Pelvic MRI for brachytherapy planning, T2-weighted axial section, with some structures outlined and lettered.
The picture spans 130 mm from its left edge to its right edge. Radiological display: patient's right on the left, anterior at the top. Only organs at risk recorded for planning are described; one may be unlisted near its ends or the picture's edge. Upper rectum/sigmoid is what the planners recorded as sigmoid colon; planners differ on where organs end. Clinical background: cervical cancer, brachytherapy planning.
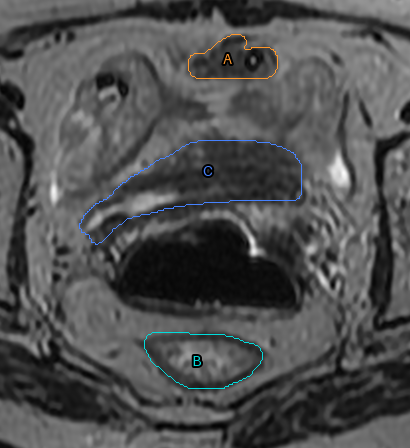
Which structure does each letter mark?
A: urinary bladder
B: rectum
C: urinary bladder
The rectum measures 38 x 18 mm (width x depth). A gap of 33 mm separates the urinary bladder from the rectum on this image. The urinary bladder appears as two separate parts on this slice.